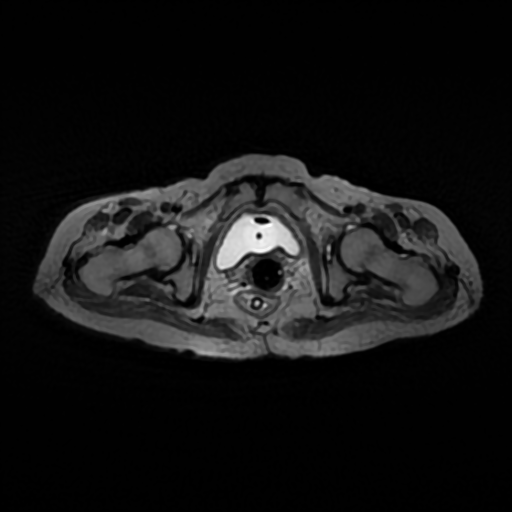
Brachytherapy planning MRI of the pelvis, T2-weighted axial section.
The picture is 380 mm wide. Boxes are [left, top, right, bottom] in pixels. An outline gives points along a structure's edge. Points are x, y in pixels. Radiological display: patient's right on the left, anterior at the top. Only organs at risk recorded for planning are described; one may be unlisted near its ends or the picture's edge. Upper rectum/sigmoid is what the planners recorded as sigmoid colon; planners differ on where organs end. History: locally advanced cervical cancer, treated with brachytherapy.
The slice passes about 1.5 cm caudal to the center of the femoral heads. Organs at risk on this slice: the bladder and the rectum. The rectum measures 3.4 x 2.2 cm (width x depth). A gap of 18 mm separates the bladder from the rectum on this image.
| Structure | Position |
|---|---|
| bladder | box [214, 211, 300, 269] |
| rectum | box [234, 289, 279, 317] |